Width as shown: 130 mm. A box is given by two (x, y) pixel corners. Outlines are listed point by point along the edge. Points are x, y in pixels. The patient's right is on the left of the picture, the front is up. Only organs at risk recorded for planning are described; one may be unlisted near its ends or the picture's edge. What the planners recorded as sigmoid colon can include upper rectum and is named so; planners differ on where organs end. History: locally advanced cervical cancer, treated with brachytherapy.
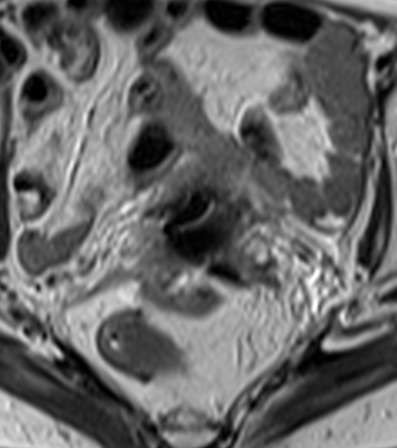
MRI of the female pelvis, axial T2 slice.
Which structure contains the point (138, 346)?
Rectum.
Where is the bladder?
Box (127, 77)-(163, 109).
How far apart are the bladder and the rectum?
A gap of 66 mm separates the bladder from the rectum on this image.
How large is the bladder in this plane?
The bladder is 1.2 x 1.1 cm in width and depth on this image.
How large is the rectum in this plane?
The rectum is 3.2 x 2.8 cm in width and depth here.